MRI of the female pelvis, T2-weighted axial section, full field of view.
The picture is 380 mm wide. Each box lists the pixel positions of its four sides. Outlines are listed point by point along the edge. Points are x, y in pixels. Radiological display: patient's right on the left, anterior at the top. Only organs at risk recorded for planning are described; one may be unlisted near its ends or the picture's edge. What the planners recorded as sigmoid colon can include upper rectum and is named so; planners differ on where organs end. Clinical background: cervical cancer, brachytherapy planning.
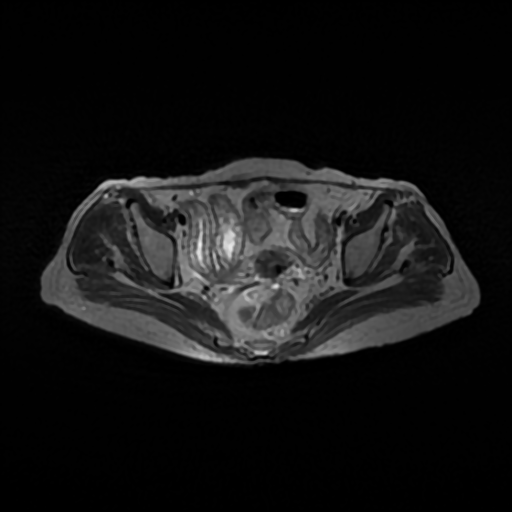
This image is taken about 3 cm above the center of the femoral heads. Organs at risk on this slice: the rectum. The rectum is 4.1 x 3.0 cm in width and depth here.
The rectum occupies outline (279, 288) (293, 298) (293, 308) (288, 318) (270, 328) (256, 328) (240, 321) (239, 311) (243, 306) (269, 300).